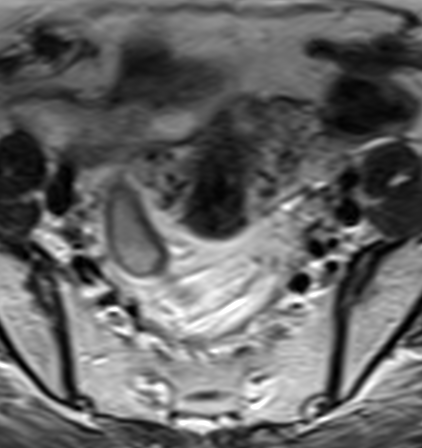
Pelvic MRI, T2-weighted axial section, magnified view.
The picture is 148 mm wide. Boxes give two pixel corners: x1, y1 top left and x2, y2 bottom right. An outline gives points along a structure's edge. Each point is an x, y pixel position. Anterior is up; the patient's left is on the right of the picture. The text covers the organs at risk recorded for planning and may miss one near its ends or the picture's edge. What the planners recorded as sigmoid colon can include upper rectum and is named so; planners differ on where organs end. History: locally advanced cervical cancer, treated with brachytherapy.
This slice includes the urinary bladder and the upper rectum/sigmoid. The urinary bladder measures 37 x 26 mm (width x depth). The upper rectum/sigmoid lies to the patient's right of the midline.
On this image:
- Urinary bladder: outline 136,39 142,42 157,39 177,60 186,63 198,60 213,63 215,69 213,83 165,110 116,101 113,89 121,71 124,54 130,42
- Upper rectum/sigmoid: outline 118,183 127,186 165,251 165,262 154,274 124,268 110,251 110,192